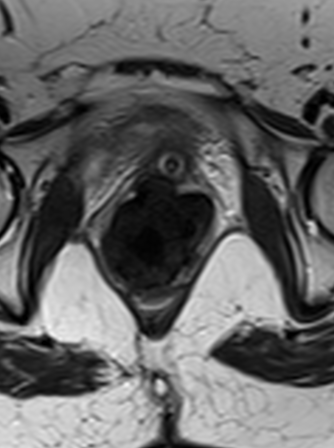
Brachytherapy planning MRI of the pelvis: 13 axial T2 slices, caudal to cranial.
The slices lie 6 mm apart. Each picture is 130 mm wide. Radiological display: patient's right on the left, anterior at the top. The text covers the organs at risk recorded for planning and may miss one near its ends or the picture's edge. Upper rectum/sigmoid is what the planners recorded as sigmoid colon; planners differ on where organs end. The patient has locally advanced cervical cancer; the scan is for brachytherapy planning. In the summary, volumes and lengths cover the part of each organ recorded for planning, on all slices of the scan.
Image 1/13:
Organs at risk on this slice: the bladder.
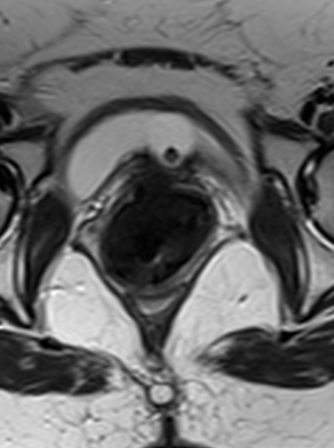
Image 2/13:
Organs at risk on this image: the bladder and the rectum. The bladder is 7.2 x 4.0 cm in width and depth on this image. The rectum measures 2.2 x 1.2 cm (width x depth).
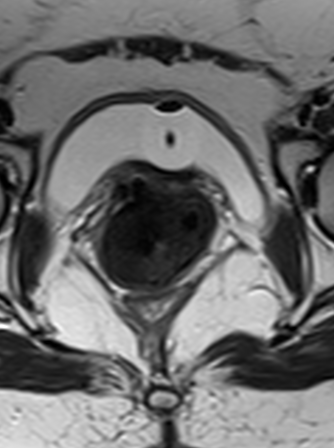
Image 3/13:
This slice includes the bladder and the rectum. The bladder measures 9.0 x 5.5 cm (width x depth).
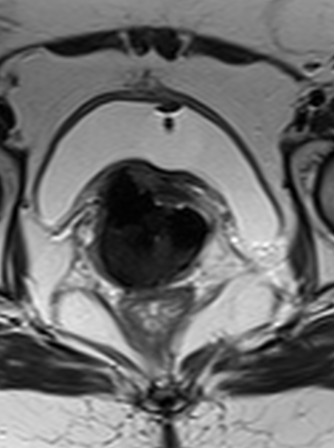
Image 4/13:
This slice includes the bladder and the rectum. The rectum is 2.7 x 2.4 cm in width and depth here.
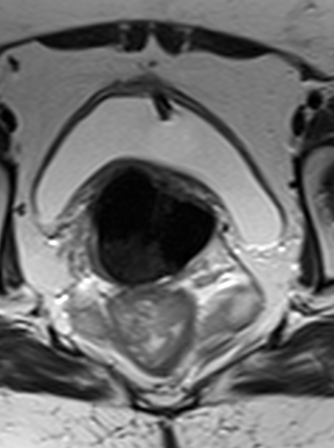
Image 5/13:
This slice includes the bladder and the rectum. The bladder is 9.8 x 6.7 cm in width and depth on this image.
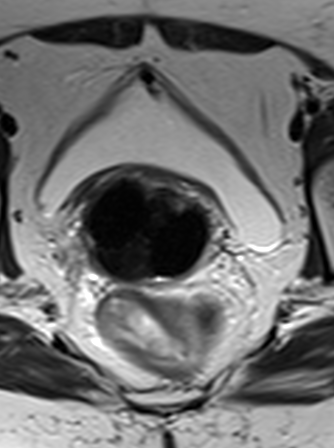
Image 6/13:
Organs at risk on this slice: the bladder and the rectum. The bladder is 9.7 x 7.4 cm in width and depth on this image. The rectum measures 5.0 x 3.8 cm (width x depth).
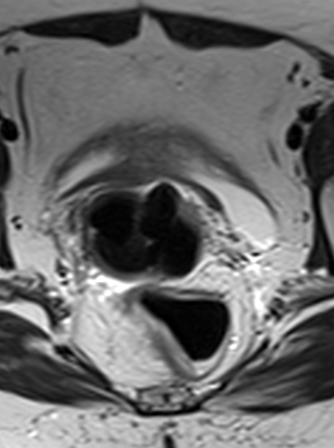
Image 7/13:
Organs at risk on this image: the bladder and the rectum. The bladder measures 9.0 x 4.9 cm (width x depth). The rectum measures 4.6 x 3.5 cm (width x depth).
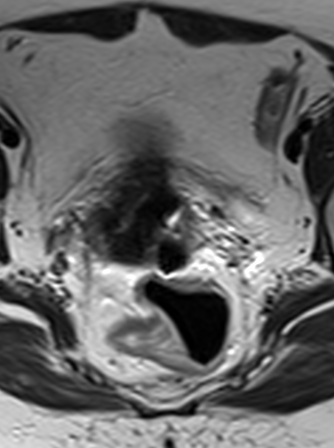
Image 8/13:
Organs at risk on this slice: the bladder and the rectum. The bladder is 2.3 x 1.8 cm in width and depth on this image. The rectum measures 5.1 x 4.0 cm (width x depth).
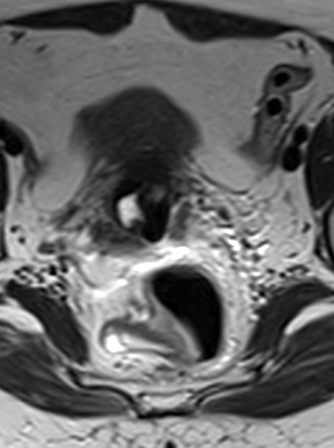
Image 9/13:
Organs at risk on this image: the rectum. The rectum measures 4.9 x 3.8 cm (width x depth).
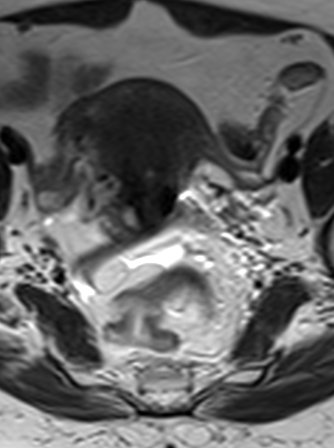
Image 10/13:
Organs at risk on this image: the rectum.
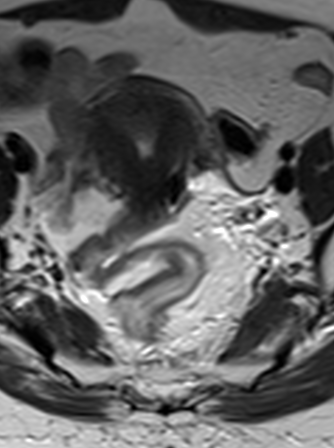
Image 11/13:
Organs at risk on this slice: the upper rectum/sigmoid. The upper rectum/sigmoid lies across the midline.
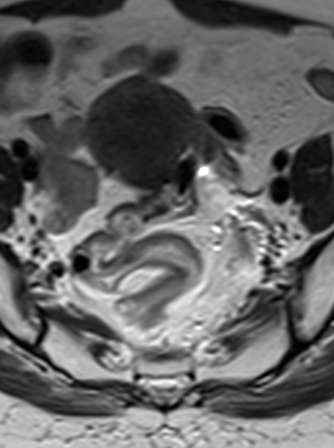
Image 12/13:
Organs at risk on this image: the upper rectum/sigmoid. The upper rectum/sigmoid lies across the midline.
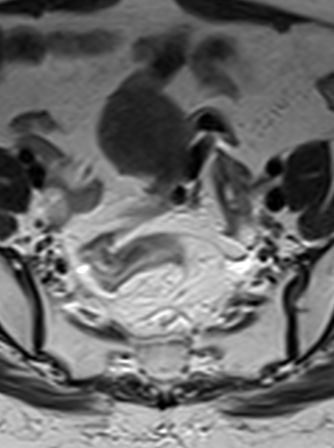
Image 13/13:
This slice includes the upper rectum/sigmoid.
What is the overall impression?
The bladder takes up about 96 mL and is 4.5 cm tall as recorded. The recorded part of the rectum is 5.1 cm tall, about 47 mL. The recorded part of the upper rectum/sigmoid is 2.1 cm tall, about 20 mL. The rectum is deepest on image 8 (40 mm front to back).